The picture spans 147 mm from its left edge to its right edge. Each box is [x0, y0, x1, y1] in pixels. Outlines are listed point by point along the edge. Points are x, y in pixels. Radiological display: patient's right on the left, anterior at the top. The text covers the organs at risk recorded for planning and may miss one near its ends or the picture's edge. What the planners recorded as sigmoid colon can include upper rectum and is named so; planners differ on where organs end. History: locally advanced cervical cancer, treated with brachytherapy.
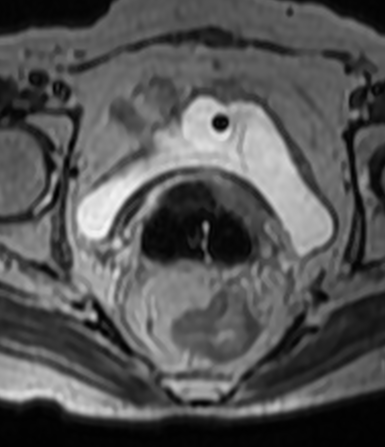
MRI of the female pelvis, T2-weighted axial section, magnified view.
The bladder is 101 x 68 mm in width and depth on this image. The bladder and the rectum lie 24 mm apart at their closest.
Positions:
- Bladder: outline 211,80 237,82 286,123 331,205 329,241 315,254 294,254 266,198 225,170 170,174 113,233 96,241 78,239 72,211 82,192 137,149 154,121
- Rectum: box [173, 282, 260, 360]